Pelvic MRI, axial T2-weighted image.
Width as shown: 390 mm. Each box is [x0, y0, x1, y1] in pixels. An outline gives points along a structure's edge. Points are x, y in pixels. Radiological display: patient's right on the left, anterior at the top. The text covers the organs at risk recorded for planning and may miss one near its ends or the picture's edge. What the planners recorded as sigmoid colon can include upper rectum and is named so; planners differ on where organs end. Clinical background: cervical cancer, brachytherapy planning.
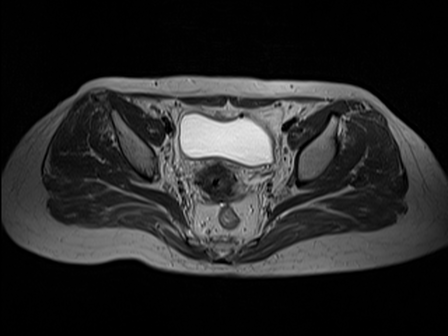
This image is taken about 3.5 cm above the center of the femoral heads. This slice includes the bladder and the rectum. The bladder is 8.2 x 4.9 cm in width and depth on this image. The rectum measures 1.8 x 2.2 cm (width x depth).
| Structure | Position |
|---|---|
| bladder | box [181, 111, 273, 166] |
| rectum | box [218, 203, 238, 227] |